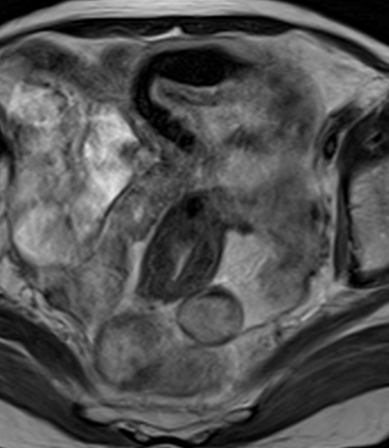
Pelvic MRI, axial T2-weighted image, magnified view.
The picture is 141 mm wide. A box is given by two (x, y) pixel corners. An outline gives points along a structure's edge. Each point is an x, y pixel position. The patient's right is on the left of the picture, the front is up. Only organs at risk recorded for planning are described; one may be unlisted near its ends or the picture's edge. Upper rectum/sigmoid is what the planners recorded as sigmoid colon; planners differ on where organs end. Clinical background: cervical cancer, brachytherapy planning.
This slice includes the bladder. The bladder is 7 x 7 mm in width and depth on this image.
Bladder: box (120, 142)-(139, 159).